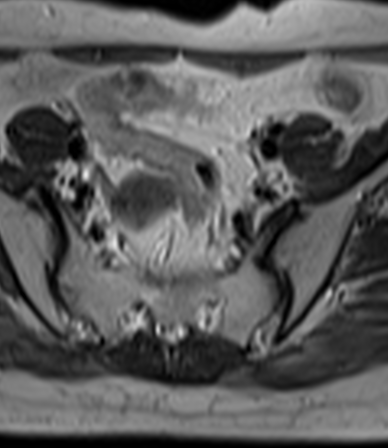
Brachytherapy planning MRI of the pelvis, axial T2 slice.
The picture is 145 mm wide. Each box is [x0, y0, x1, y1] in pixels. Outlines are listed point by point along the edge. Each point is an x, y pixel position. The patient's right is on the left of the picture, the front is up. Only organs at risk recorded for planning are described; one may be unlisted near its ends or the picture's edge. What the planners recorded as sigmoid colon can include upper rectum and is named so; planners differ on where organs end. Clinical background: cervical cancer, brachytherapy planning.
The upper rectum/sigmoid lies across the midline.
On this image:
- Upper rectum/sigmoid: outline 102,79 157,79 180,86 219,82 226,89 226,99 219,105 148,109 125,115 164,141 196,151 213,167 213,193 196,216 183,209 187,200 164,161 115,154 92,138 82,89